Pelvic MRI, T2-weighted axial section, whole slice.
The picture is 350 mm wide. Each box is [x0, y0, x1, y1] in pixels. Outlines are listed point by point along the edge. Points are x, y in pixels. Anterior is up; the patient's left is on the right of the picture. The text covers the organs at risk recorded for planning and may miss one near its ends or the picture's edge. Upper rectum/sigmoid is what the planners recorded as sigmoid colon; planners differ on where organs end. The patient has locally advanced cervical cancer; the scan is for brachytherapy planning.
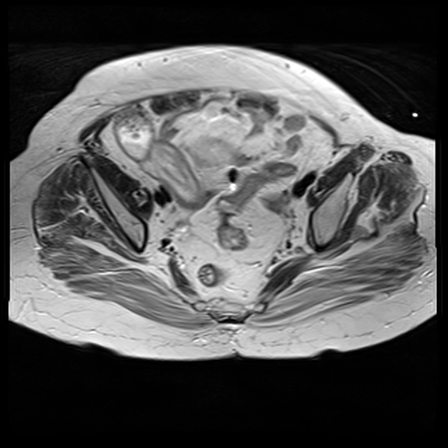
The slice passes about 3.5 cm cranial to the center of the femoral heads. Organs at risk on this slice: the upper rectum/sigmoid colon. This slice cuts the upper rectum/sigmoid colon in two places.
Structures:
- Upper rectum/sigmoid colon (part 1): outline 203,266 210,266 219,269 220,272 219,280 214,283 206,283 203,282 199,275 199,270 200,268
- Upper rectum/sigmoid colon (part 2): outline 272,163 289,163 293,168 291,171 277,177 256,192 234,217 235,228 242,230 245,234 244,244 235,248 226,245 219,234 221,216 221,207 219,203 220,198 231,193 244,178 258,172